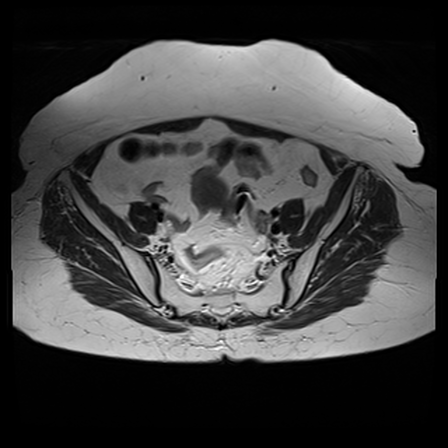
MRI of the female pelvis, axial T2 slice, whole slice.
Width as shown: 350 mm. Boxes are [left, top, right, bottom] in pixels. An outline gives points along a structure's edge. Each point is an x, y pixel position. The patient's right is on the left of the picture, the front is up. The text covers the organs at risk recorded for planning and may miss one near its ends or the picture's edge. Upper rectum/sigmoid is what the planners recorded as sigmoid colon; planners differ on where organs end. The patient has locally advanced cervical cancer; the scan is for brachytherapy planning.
The slice passes about 7 cm above the center of the femoral heads. The upper rectum/sigmoid is seen to the patient's right of the midline.
The upper rectum/sigmoid lies at box [185, 244, 222, 268].